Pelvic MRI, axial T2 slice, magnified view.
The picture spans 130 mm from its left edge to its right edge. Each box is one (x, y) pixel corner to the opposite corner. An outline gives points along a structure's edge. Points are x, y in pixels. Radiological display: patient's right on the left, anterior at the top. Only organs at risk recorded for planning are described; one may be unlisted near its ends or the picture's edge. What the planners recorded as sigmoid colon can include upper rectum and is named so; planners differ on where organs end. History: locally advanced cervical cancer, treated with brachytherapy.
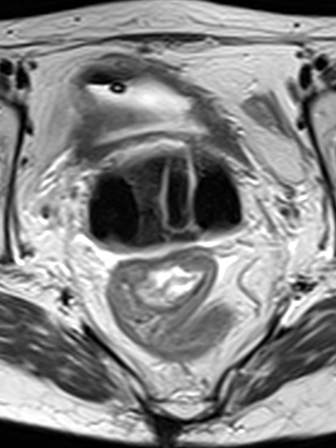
The urinary bladder measures 7.0 x 4.1 cm (width x depth). The urinary bladder and the rectum lie 37 mm apart at their closest.
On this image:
- Urinary bladder: box (66, 58) to (247, 164)
- Rectum: box (104, 250) to (234, 361)